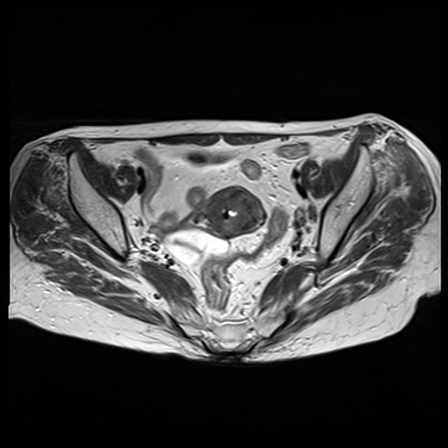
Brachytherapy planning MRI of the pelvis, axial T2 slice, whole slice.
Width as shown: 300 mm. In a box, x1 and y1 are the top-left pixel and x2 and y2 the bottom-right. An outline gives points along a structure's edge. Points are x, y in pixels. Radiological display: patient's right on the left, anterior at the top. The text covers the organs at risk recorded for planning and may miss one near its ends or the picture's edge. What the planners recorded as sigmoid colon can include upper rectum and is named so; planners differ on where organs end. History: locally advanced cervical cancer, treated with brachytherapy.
The slice passes about 5 cm cranial to the center of the femoral heads. This slice includes the upper rectum/sigmoid. The upper rectum/sigmoid lies across the midline.
The upper rectum/sigmoid is seen at outline 275,207 287,217 286,228 266,248 265,254 258,261 245,261 238,258 228,268 230,275 228,301 221,310 213,310 207,304 202,289 200,283 202,266 213,254 221,251 242,251 248,254 255,254 265,237 272,210.